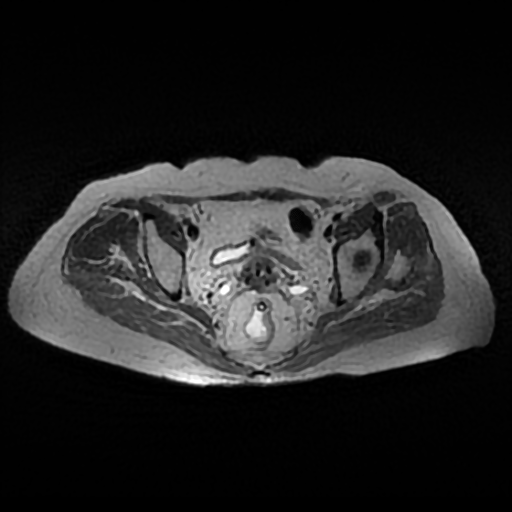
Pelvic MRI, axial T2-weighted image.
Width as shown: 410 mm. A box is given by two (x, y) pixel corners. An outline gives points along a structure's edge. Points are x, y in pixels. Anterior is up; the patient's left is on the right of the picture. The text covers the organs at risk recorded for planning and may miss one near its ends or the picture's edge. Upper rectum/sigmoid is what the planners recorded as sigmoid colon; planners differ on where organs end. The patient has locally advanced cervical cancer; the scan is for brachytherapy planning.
Level: about 2.5 cm cranial to the center of the femoral heads. This slice includes the urinary bladder and the rectum. The urinary bladder is 7.4 x 2.6 cm in width and depth on this image. The rectum measures 2.5 x 3.8 cm (width x depth).
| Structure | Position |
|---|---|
| urinary bladder | outline (245, 239) (253, 239) (259, 246) (268, 246) (284, 252) (300, 263) (301, 269) (292, 270) (286, 268) (279, 265) (274, 259) (258, 253) (251, 254) (234, 262) (220, 265) (212, 264) (211, 256) (215, 248) (221, 245) (231, 245) |
| rectum | box (244, 297)-(274, 343) |